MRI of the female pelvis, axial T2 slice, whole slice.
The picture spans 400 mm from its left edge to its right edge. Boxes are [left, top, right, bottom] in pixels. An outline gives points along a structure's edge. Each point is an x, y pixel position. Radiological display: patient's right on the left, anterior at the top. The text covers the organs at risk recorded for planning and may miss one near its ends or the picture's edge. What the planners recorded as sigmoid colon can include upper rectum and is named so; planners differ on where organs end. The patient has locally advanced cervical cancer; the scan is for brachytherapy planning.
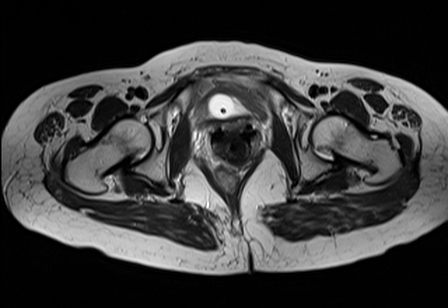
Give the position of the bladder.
Box [193, 81, 266, 126].
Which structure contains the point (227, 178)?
Rectum.
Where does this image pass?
This image is taken about 2 cm caudal to the center of the femoral heads.
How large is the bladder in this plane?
The bladder is 66 x 41 mm in width and depth on this image.
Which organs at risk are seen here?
This slice includes the bladder and the rectum.